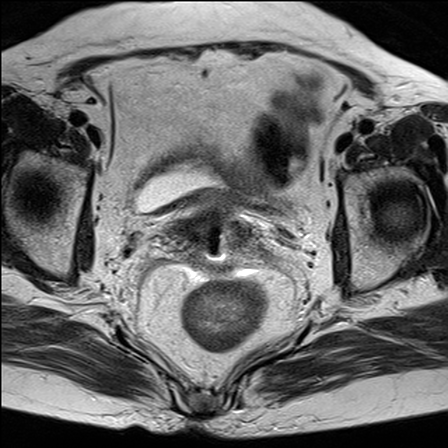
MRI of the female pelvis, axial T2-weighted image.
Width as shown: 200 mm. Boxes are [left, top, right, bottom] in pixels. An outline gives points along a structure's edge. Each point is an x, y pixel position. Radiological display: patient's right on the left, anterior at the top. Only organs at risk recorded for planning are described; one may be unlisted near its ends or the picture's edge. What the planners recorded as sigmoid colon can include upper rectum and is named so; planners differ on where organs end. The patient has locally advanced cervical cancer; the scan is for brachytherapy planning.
The slice passes about 1.5 cm above the center of the femoral heads. The bladder measures 8.2 x 3.9 cm (width x depth).
On this image:
- Bladder: outline 196,146 216,154 255,192 272,200 310,209 311,224 301,231 291,231 268,220 261,212 214,192 193,195 151,216 136,214 129,205 136,178 160,157
- Rectum: outline 219,279 255,280 265,291 258,326 233,352 202,349 179,319 186,293
- Left femoral head: outline 394,195 408,196 417,205 417,219 412,228 406,233 384,231 378,227 373,217 375,205